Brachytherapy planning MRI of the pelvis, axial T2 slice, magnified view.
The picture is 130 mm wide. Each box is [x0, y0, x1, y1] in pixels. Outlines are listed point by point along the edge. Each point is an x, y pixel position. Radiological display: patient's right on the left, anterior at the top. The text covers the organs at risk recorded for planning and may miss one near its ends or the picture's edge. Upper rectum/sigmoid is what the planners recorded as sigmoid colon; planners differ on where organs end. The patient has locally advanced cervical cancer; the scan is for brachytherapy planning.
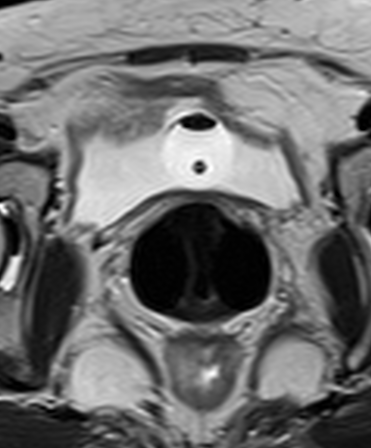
The bladder measures 86 x 56 mm (width x depth). The rectum measures 28 x 26 mm (width x depth). A gap of 44 mm separates the bladder from the rectum on this image.
Positions:
- Bladder: box [62, 72, 308, 230]
- Rectum: box [166, 334, 246, 408]